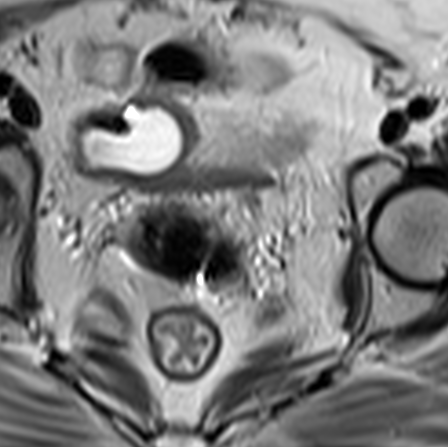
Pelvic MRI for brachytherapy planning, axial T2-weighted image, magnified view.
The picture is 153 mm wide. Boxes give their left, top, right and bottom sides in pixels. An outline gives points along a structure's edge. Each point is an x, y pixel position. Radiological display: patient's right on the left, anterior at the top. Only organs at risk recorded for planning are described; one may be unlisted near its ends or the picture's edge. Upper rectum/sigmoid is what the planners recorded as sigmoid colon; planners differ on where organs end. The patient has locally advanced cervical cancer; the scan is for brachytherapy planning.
The urinary bladder is 70 x 49 mm in width and depth on this image. The rectum measures 25 x 26 mm (width x depth). The urinary bladder and the rectum lie 46 mm apart at their closest.
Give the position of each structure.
The urinary bladder is seen at outline (169, 38) (198, 38) (242, 60) (264, 56) (275, 71) (260, 85) (195, 96) (187, 103) (195, 144) (173, 165) (136, 176) (82, 173) (74, 162) (82, 118) (129, 100) (140, 89) (144, 52).
The rectum is seen at outline (162, 308) (184, 308) (213, 326) (217, 355) (206, 373) (191, 381) (173, 381) (155, 366) (147, 348) (147, 322).